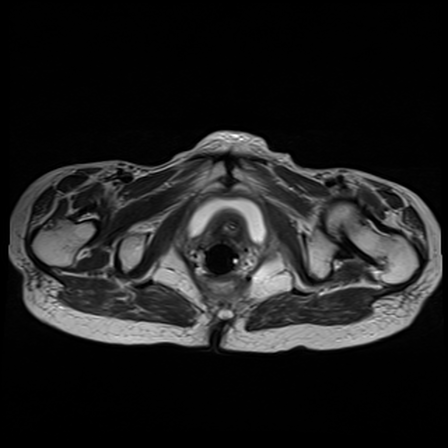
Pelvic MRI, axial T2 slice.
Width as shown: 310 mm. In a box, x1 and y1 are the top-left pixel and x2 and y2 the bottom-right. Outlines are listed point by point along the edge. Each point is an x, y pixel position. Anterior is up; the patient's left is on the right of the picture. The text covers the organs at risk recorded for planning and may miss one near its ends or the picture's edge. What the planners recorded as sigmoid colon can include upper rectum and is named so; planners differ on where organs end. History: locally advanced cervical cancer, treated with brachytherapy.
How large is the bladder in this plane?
The urinary bladder is 56 x 35 mm in width and depth on this image.
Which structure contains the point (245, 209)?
Urinary bladder.
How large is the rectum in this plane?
The rectum measures 27 x 14 mm (width x depth).
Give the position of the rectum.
Outline 207,276 237,277 240,279 241,286 240,289 234,291 226,294 217,294 205,286 203,280.
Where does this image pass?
Level: about 2 cm below the center of the femoral heads.